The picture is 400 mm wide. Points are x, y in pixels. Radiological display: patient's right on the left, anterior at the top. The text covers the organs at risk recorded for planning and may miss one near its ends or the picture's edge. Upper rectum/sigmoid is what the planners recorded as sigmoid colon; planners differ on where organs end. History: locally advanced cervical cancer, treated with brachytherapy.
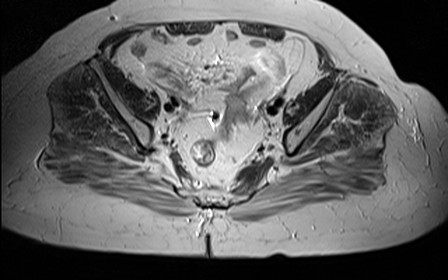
MRI of the female pelvis, axial T2-weighted image, whole slice.
Level: about 4.5 cm above the center of the femoral heads. This slice cuts the upper rectum/sigmoid in two places.
The upper rectum/sigmoid (part 1) is seen at (203, 153).
Upper rectum/sigmoid (part 2): (237, 105).